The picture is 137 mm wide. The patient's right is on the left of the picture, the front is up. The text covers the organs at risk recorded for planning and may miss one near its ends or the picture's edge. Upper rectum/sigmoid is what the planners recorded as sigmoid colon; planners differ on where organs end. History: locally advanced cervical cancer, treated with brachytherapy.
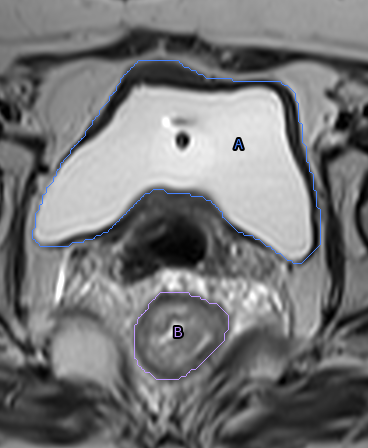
Pelvic MRI, axial T2 slice, with some structures outlined and lettered.
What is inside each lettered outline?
A: urinary bladder
B: rectum